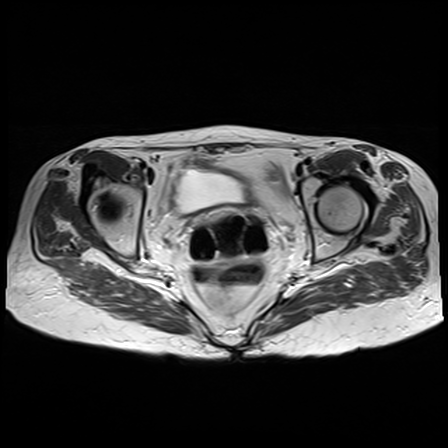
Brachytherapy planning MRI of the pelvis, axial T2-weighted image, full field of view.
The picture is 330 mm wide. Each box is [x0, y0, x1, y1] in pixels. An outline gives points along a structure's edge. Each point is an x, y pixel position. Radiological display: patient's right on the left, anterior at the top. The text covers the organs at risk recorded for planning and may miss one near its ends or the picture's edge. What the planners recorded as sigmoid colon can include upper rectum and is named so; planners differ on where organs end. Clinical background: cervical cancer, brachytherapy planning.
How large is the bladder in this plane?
The urinary bladder measures 6.2 x 4.3 cm (width x depth).
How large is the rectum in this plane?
The rectum measures 5.7 x 4.1 cm (width x depth).
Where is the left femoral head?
Box [318, 186, 362, 230].
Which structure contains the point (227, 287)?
Rectum.
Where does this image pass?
This image is taken about 2 cm cranial to the center of the femoral heads.
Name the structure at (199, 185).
Urinary bladder.